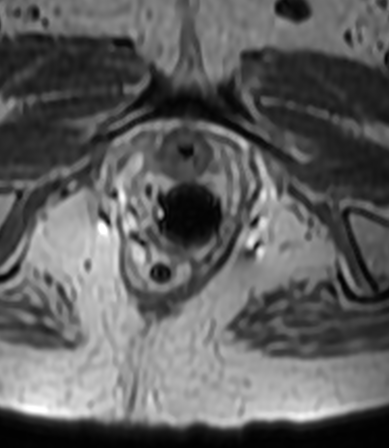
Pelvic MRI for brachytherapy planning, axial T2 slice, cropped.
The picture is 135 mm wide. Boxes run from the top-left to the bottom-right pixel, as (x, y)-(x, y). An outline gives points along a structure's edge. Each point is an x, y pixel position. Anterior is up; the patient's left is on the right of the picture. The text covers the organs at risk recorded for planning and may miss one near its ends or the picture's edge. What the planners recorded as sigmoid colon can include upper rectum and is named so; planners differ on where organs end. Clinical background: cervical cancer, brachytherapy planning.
Organs at risk on this slice: the rectum. The rectum measures 2.5 x 3.0 cm (width x depth).
Rectum: outline (130, 209) (140, 213) (165, 252) (190, 261) (192, 275) (188, 281) (152, 292) (134, 277) (123, 254) (121, 234) (121, 219).